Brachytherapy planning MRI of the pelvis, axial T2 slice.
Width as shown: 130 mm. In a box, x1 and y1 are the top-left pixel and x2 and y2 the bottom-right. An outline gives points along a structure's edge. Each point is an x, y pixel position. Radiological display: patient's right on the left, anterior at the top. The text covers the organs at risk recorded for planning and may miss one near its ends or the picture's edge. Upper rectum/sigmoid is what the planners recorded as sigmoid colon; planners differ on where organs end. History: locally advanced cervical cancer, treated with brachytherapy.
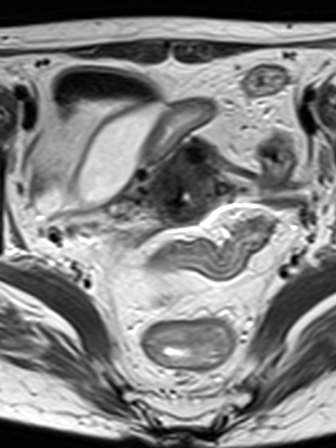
Organs at risk on this slice: the rectum and the upper rectum/sigmoid.
The rectum occupies outline 200,319 222,321 231,331 231,350 214,370 175,370 146,353 146,331 156,321.
The upper rectum/sigmoid is seen at outline 256,214 268,219 273,231 246,256 246,268 231,280 205,277 188,268 154,270 149,265 149,258 158,248 180,241 207,239 224,243 241,222.